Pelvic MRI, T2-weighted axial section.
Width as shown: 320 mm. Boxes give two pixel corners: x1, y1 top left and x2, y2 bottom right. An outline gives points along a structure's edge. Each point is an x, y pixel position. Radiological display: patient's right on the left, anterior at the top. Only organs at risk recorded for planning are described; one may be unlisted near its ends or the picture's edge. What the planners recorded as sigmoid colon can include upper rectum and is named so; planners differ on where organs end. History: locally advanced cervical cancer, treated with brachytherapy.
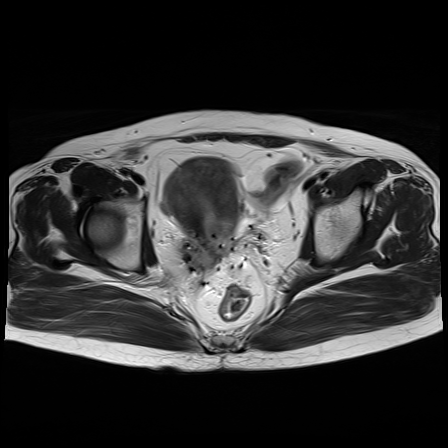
Level: about 1.5 cm above the center of the femoral heads. The rectum is 24 x 26 mm in width and depth here.
The rectum is seen at outline 232,285 238,286 249,292 251,295 251,301 248,307 236,319 225,320 221,317 219,308 227,288.
The right femoral head is seen at outline 98,213 112,213 120,220 119,232 111,242 97,242 88,234 90,220.